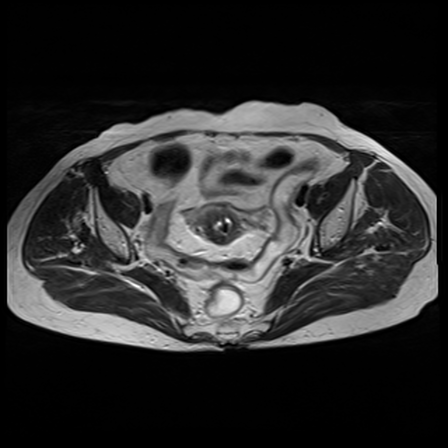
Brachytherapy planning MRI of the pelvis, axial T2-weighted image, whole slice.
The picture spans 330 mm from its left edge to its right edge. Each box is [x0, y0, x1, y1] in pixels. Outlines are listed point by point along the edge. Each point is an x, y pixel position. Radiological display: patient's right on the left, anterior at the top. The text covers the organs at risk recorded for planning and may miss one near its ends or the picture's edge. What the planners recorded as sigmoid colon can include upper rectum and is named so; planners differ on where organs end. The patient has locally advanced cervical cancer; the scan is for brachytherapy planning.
This image is taken about 4 cm above the center of the femoral heads. This slice includes the rectum. The rectum is 29 x 29 mm in width and depth here.
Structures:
- Rectum: outline 219,282 235,286 242,294 242,303 240,308 226,319 212,318 205,310 205,305 210,298 212,289